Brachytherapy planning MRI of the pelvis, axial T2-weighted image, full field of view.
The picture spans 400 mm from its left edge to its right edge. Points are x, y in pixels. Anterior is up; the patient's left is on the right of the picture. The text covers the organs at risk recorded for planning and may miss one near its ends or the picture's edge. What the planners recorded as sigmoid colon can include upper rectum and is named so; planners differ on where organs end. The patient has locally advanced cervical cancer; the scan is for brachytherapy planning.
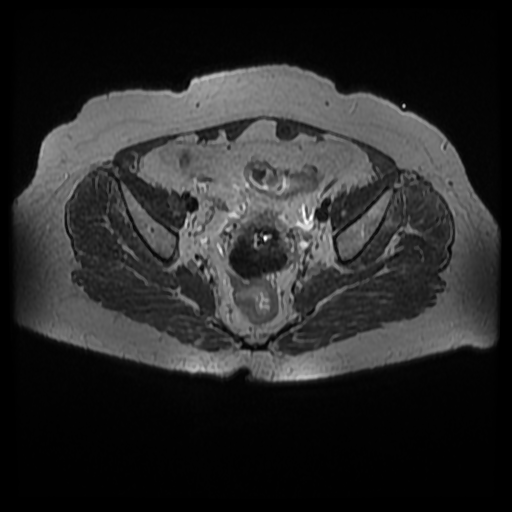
The slice passes about 4 cm above the center of the femoral heads. The rectum measures 3.8 x 3.8 cm (width x depth).
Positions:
- Rectum: (257, 299)